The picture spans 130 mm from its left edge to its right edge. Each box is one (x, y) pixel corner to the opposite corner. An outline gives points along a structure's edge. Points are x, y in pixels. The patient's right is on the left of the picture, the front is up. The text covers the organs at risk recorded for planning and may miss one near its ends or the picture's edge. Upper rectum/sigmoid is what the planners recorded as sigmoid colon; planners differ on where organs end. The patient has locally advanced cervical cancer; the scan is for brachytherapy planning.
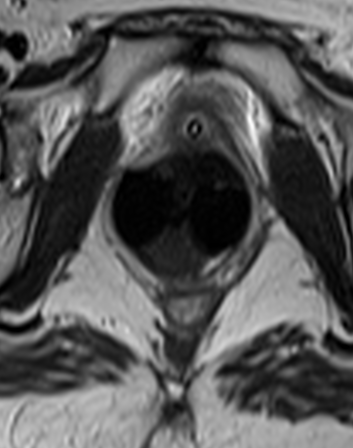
MRI of the female pelvis, T2-weighted axial section.
The rectum is 26 x 15 mm in width and depth here.
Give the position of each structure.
The rectum occupies box (156, 289) to (227, 329).